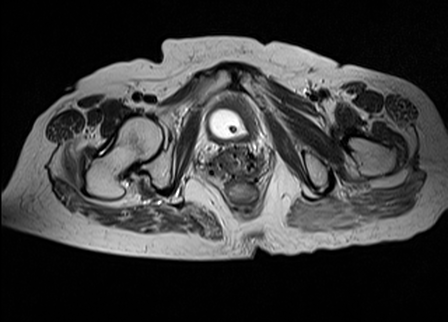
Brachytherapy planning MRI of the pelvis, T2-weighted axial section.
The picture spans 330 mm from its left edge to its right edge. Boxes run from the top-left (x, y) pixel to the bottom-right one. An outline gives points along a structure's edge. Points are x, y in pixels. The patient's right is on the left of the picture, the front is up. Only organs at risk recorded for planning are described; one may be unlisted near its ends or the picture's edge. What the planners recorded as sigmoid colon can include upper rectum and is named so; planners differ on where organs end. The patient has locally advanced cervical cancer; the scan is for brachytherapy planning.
The slice passes about 2.5 cm below the center of the femoral heads. The urinary bladder measures 3.6 x 3.4 cm (width x depth). The rectum measures 2.2 x 1.9 cm (width x depth).
The urinary bladder occupies box (206, 97) to (254, 142).
The rectum occupies box (227, 179) to (255, 203).